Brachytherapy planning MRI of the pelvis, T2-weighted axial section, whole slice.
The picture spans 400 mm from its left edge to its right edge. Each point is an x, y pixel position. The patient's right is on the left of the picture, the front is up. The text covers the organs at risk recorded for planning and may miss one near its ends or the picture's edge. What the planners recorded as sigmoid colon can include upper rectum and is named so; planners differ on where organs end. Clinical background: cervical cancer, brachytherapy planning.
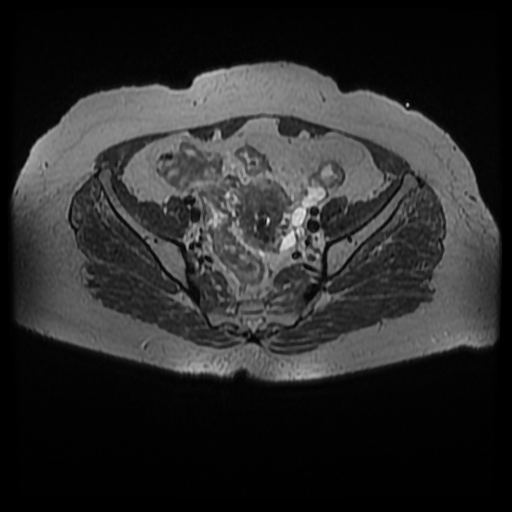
The slice passes about 5.5 cm above the center of the femoral heads. Organs at risk on this image: the upper rectum/sigmoid colon.
[{"name": "upper rectum/sigmoid colon", "at": "(248, 268)"}]